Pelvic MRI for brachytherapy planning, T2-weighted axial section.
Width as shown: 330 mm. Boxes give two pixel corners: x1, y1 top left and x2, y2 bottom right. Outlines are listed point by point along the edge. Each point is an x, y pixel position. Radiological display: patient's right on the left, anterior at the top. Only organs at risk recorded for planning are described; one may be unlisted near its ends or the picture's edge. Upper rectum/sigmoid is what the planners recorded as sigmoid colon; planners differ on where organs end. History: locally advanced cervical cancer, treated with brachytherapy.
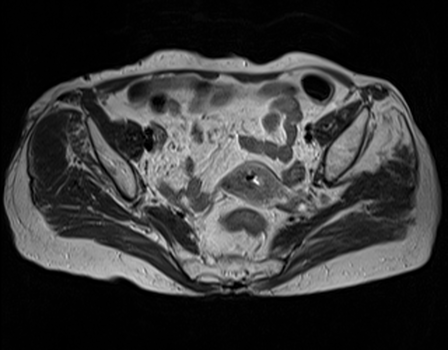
The slice passes about 4.5 cm cranial to the center of the femoral heads. Organs at risk on this slice: the upper rectum/sigmoid.
The upper rectum/sigmoid lies at outline 237,209 248,209 258,213 263,219 265,228 259,234 251,234 241,227 227,227 223,223 223,217.